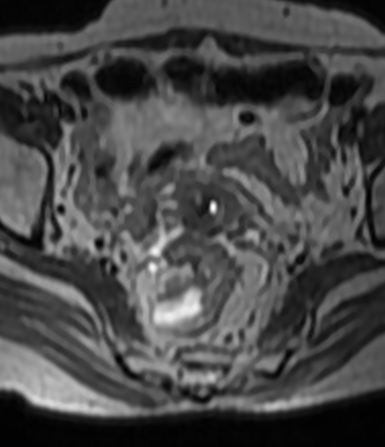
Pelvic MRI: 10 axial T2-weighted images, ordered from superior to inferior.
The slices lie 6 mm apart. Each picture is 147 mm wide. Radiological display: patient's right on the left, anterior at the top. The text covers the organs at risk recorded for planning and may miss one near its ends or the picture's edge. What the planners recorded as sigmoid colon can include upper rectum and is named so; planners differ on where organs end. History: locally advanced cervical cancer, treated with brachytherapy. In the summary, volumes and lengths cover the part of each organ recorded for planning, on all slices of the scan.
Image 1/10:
Organs at risk on this slice: the bladder and the upper rectum/sigmoid. The bladder is 9 x 7 mm in width and depth on this image. The upper rectum/sigmoid is seen across the midline.
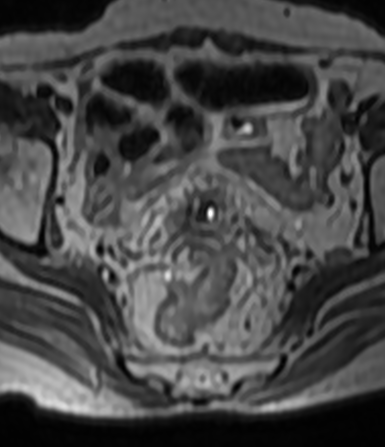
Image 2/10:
Organs at risk on this slice: the bladder and the upper rectum/sigmoid. The bladder measures 1.7 x 0.9 cm (width x depth). The upper rectum/sigmoid is seen across the midline.
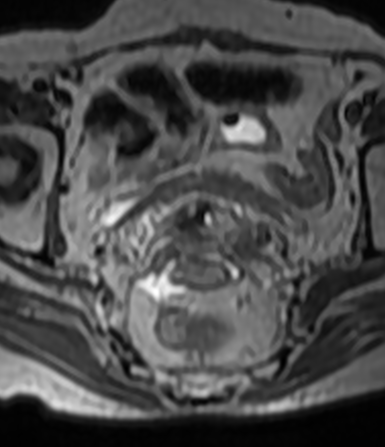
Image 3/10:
This slice includes the bladder and the rectum. The rectum is 2.7 x 1.7 cm in width and depth here. The bladder appears as two separate parts on this slice.
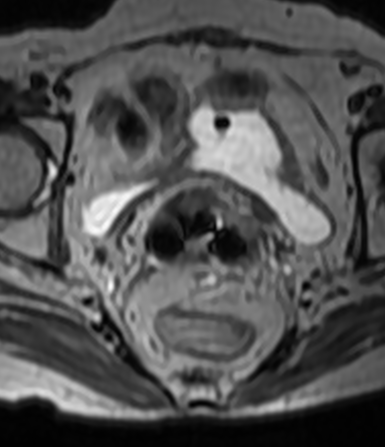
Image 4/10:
This slice includes the bladder and the rectum. The bladder measures 9.7 x 6.7 cm (width x depth).
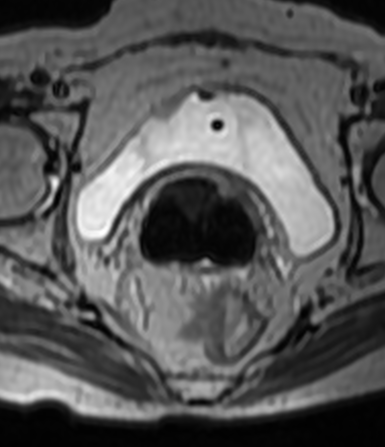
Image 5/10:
This slice includes the bladder and the rectum. The bladder measures 10.2 x 6.9 cm (width x depth). A gap of 22 mm separates the bladder from the rectum on this image.
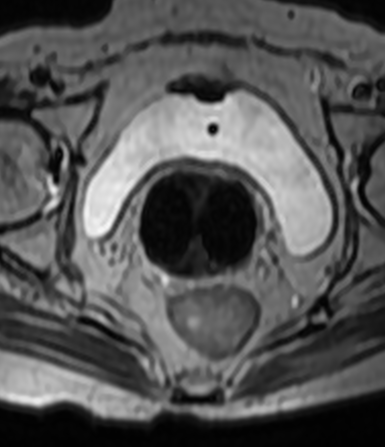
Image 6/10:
This slice includes the bladder and the rectum. The bladder is 10.0 x 7.1 cm in width and depth on this image.
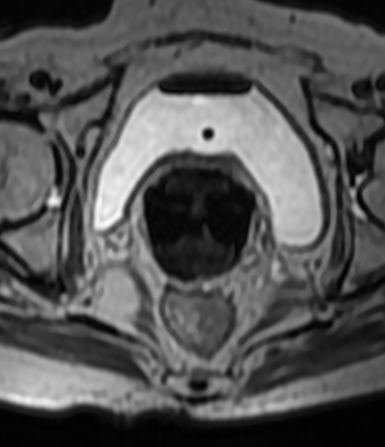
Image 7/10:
Organs at risk on this slice: the bladder and the rectum. The bladder is 9.0 x 6.9 cm in width and depth on this image.
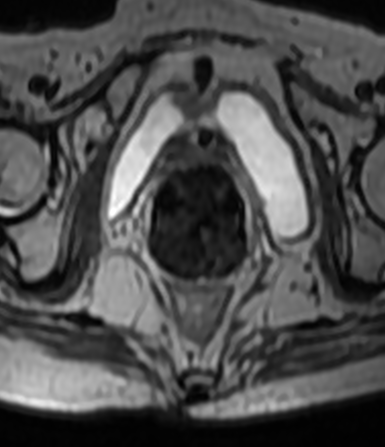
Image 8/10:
This slice includes the bladder and the rectum. The bladder is 8.0 x 6.3 cm in width and depth on this image. The rectum measures 2.3 x 2.2 cm (width x depth). A gap of 27 mm separates the bladder from the rectum on this image.
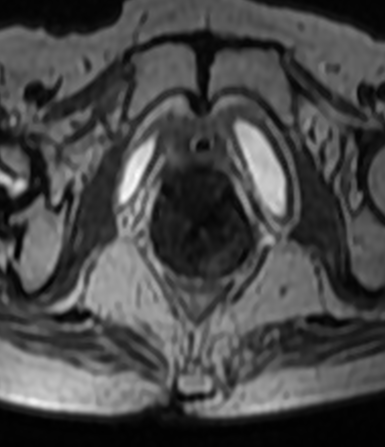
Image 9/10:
Organs at risk on this slice: the bladder. This slice cuts the bladder in two places.
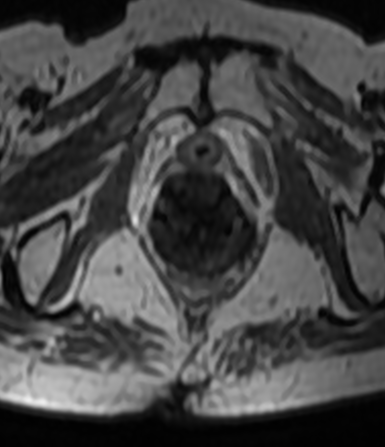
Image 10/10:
This slice includes the bladder.
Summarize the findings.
- The bladder takes up about 99 mL and is 5.8 cm tall as recorded.
- Rectum, recorded part: about 20 mL over 3.9 cm.
- Upper rectum/sigmoid, recorded part: about 8 mL over 1.2 cm in height.
- The rectum is deepest on image 5 (30 mm front to back).